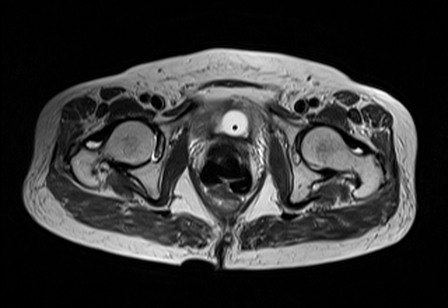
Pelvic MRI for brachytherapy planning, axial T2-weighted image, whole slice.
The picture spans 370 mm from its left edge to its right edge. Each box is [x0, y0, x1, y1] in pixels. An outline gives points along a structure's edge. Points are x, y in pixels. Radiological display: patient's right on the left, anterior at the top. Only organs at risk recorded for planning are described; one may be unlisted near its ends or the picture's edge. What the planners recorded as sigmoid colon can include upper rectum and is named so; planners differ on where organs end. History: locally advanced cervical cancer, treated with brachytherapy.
Level: about 0.5 cm caudal to the center of the femoral heads. Organs at risk on this slice: the bladder and the rectum. The bladder is 40 x 32 mm in width and depth on this image.
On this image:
- Bladder: outline 224,101 237,101 248,109 254,121 254,133 248,139 226,135 209,137 206,135 210,114 219,102
- Rectum: outline 210,191 227,195 230,198 237,198 240,203 233,210 221,210 209,199 207,193